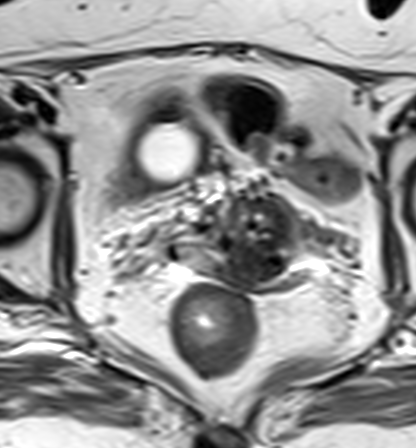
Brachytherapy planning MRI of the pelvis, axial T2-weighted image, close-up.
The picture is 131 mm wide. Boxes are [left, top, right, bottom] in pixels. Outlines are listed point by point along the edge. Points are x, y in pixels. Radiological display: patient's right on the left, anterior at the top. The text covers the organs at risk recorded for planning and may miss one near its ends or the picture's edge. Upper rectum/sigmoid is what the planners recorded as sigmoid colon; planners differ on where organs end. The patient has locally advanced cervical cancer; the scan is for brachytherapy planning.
The urinary bladder measures 43 x 40 mm (width x depth). The rectum is 28 x 30 mm in width and depth here.
[{"name": "urinary bladder", "at": "outline 166,93 191,112 226,156 229,169 223,175 210,169 188,175 169,188 137,194 102,216 96,204 109,172 140,121"}, {"name": "rectum", "at": "box [168, 285, 255, 379]"}]